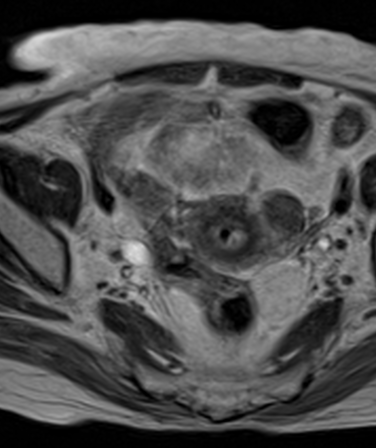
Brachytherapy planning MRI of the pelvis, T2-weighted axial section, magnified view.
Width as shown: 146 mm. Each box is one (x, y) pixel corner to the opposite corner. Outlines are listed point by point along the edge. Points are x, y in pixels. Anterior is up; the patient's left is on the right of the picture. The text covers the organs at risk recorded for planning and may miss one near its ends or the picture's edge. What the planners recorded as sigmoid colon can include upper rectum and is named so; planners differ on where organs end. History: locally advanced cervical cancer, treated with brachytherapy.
Organs at risk on this slice: the bladder and the upper rectum/sigmoid. The bladder is 23 x 17 mm in width and depth on this image. The upper rectum/sigmoid lies across the midline.
The bladder lies at outline 182,127 203,127 220,134 227,144 224,163 214,170 178,165 170,155 170,140.
The upper rectum/sigmoid lies at outline 178,199 189,201 193,208 189,231 195,250 222,275 233,281 241,281 252,290 254,322 248,330 237,334 216,332 208,322 210,313 218,307 216,298 189,277 161,273 151,256 146,248 146,233 163,208.